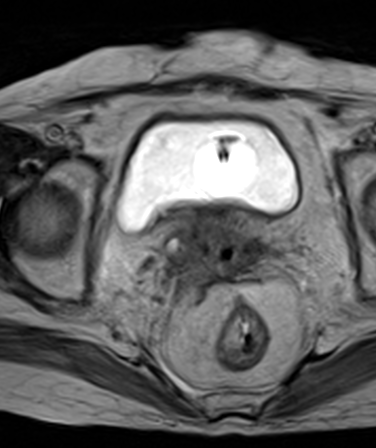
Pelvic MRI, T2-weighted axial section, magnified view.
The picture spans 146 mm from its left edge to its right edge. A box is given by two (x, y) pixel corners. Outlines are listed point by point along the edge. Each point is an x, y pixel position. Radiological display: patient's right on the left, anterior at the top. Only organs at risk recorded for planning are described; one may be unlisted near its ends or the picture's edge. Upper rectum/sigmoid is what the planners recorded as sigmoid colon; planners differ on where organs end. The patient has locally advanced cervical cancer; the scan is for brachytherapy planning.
The bladder measures 74 x 47 mm (width x depth). The rectum is 20 x 26 mm in width and depth here. The bladder and the rectum lie 35 mm apart at their closest.
[{"name": "bladder", "at": "box (110, 108)-(299, 229)"}, {"name": "rectum", "at": "box (218, 302)-(269, 369)"}, {"name": "right femoral head", "at": "box (15, 184)-(75, 255)"}]